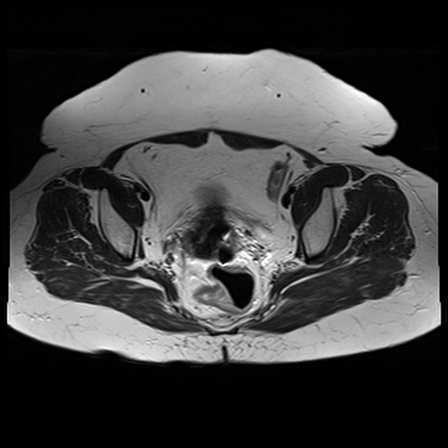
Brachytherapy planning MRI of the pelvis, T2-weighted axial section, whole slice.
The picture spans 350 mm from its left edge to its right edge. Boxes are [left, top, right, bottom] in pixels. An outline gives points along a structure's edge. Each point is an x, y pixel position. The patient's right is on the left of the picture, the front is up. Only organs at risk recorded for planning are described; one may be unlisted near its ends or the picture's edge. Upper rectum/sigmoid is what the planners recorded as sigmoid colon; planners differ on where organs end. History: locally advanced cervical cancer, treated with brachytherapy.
This image is taken about 4 cm above the center of the femoral heads. This slice includes the urinary bladder and the rectum. The urinary bladder measures 23 x 18 mm (width x depth).
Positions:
- Urinary bladder: outline 242,216 245,216 249,219 252,219 256,221 262,223 268,228 269,231 269,235 268,237 262,237 252,226 245,223 241,219
- Rectum: box [195, 263, 259, 314]